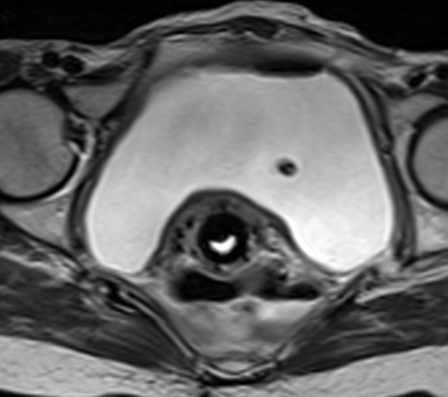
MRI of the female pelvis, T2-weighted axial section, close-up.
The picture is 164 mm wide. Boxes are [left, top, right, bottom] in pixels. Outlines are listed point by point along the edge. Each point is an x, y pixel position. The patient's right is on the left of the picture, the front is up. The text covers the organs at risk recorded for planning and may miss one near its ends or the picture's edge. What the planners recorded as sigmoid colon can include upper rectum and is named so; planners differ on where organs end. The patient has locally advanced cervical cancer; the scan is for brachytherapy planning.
Organs at risk on this image: the bladder and the rectum.
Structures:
- Bladder: outline 239,56 307,59 355,85 392,194 387,249 347,270 326,270 305,257 286,225 247,194 199,191 175,207 141,270 104,268 85,249 83,212 107,157 167,72
- Rectum: outline 183,270 210,278 270,270 286,276 292,284 313,286 318,299 292,326 265,342 218,339 188,326 170,302 167,284